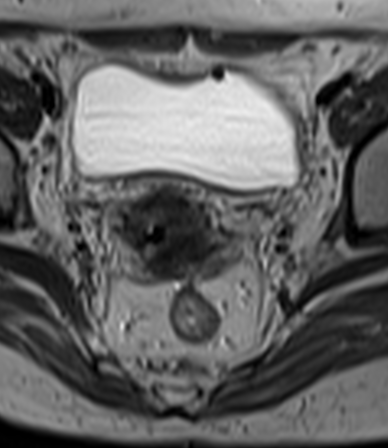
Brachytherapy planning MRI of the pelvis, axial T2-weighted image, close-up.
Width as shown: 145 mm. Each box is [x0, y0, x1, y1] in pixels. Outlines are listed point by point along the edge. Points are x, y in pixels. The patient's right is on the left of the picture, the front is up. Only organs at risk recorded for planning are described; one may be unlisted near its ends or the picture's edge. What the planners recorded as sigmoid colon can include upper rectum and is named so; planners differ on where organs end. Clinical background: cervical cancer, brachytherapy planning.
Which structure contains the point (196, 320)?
Rectum.
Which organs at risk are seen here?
Organs at risk on this slice: the bladder and the rectum.
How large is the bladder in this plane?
The bladder measures 89 x 50 mm (width x depth).
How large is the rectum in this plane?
The rectum measures 18 x 21 mm (width x depth).
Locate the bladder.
Outline 109,60 167,73 252,69 284,99 301,128 297,180 281,190 219,190 174,174 79,177 66,151 73,89 89,66.